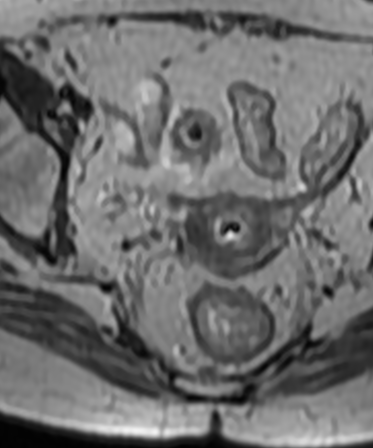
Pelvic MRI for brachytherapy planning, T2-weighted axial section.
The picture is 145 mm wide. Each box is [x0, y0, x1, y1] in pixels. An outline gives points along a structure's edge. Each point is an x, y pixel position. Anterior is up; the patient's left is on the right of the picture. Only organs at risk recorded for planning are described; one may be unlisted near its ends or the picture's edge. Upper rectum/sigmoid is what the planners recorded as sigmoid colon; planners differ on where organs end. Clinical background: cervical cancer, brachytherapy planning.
Organs at risk on this image: the bladder and the rectum. The bladder appears as two separate parts on this slice.
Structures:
- Bladder (part 1): box [99, 198, 125, 217]
- Bladder (part 2): box [171, 111, 219, 155]
- Rectum: box [187, 284, 275, 361]